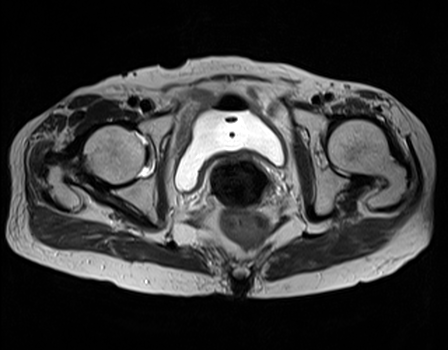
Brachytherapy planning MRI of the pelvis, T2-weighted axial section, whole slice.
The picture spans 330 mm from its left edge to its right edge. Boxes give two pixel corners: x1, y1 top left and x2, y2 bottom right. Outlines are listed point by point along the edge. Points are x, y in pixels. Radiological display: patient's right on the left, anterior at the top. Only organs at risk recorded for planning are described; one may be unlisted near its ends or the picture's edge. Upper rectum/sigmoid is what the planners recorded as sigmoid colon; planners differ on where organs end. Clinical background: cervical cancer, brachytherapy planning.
This image is taken about 1 cm below the center of the femoral heads. This slice includes the bladder and the rectum. The bladder measures 82 x 74 mm (width x depth).
[{"name": "bladder", "at": "box x1=175 y1=92 x2=286 y2=192"}, {"name": "rectum", "at": "box x1=221 y1=209 x2=266 y2=247"}]